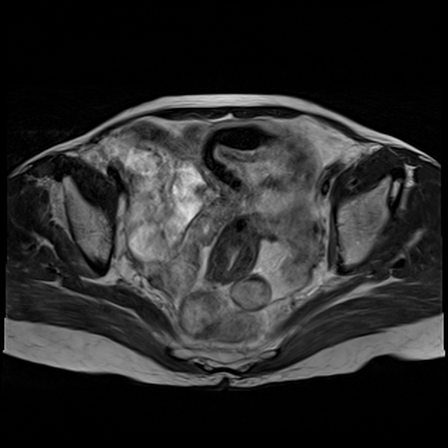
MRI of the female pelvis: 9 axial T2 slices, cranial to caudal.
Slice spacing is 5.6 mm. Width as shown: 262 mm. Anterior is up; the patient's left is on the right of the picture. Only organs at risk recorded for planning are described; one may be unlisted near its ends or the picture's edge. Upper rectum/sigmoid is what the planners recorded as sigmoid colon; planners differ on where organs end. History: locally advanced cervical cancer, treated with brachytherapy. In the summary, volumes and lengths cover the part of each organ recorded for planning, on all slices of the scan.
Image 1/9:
This image is taken about 3 cm above the center of the femoral heads. Organs at risk on this image: the urinary bladder.
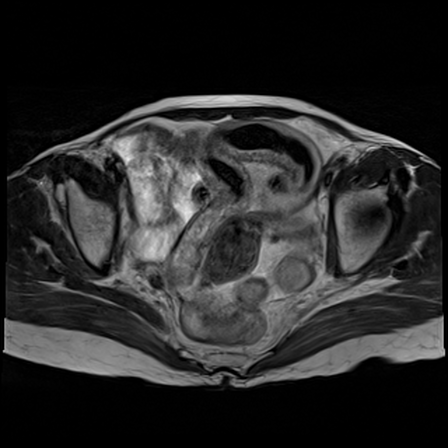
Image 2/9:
This image is taken about 2.5 cm cranial to the center of the femoral heads. Organs at risk on this slice: the urinary bladder and the upper rectum/sigmoid colon. This slice cuts the upper rectum/sigmoid colon in two places.
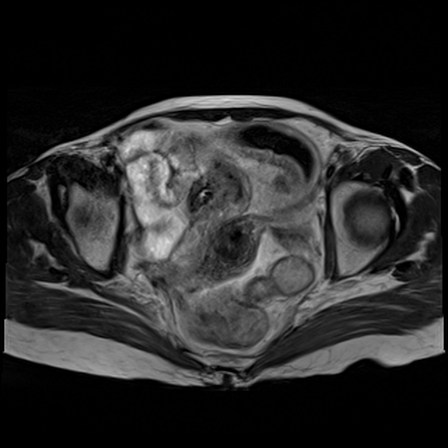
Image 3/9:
Level: about 2 cm cranial to the center of the femoral heads. This slice includes the urinary bladder, the upper rectum/sigmoid colon and the left femoral head. The upper rectum/sigmoid colon is seen across the midline.
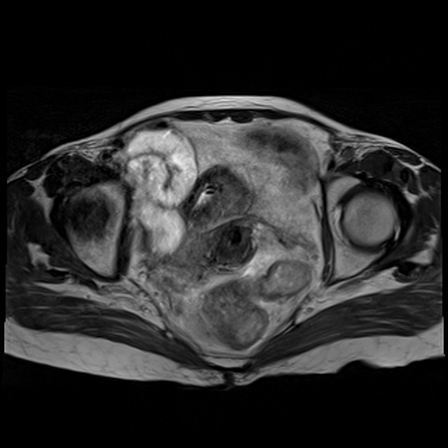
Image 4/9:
This image is taken about 1.5 cm above the center of the femoral heads. Organs at risk on this image: the urinary bladder, the upper rectum/sigmoid colon and the left femoral head. The urinary bladder is 3.8 x 3.4 cm in width and depth on this image. The upper rectum/sigmoid colon is seen across the midline.
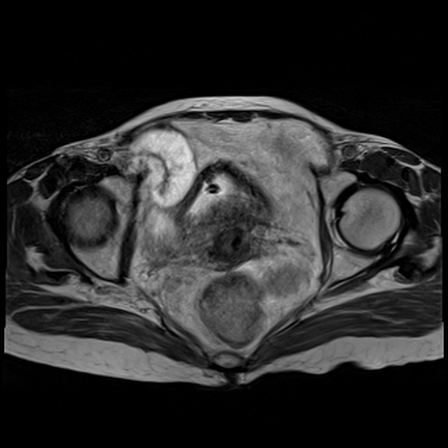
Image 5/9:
This image is taken about 1 cm cranial to the center of the femoral heads. Organs at risk on this image: the urinary bladder, the rectum and both femoral heads.
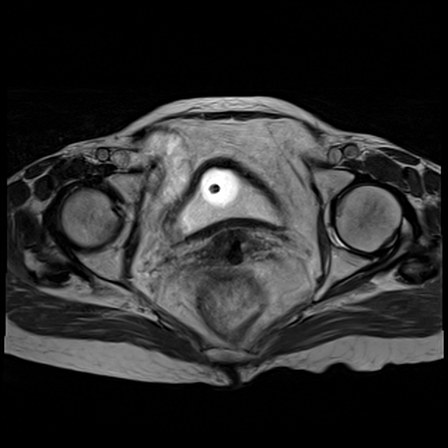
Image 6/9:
The slice passes near the center of the femoral heads. Organs at risk on this slice: the urinary bladder, the rectum and both femoral heads.
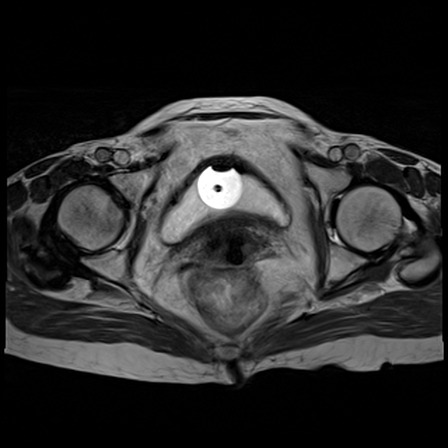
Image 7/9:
The slice passes near the widest part of the femoral heads. This slice includes the urinary bladder, the rectum and both femoral heads.
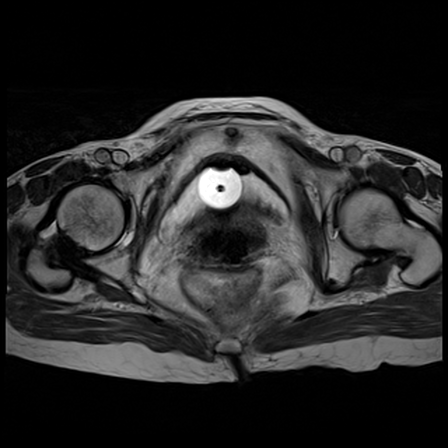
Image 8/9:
Level: about 1 cm caudal to the center of the femoral heads. Organs at risk on this slice: the urinary bladder and the rectum. The urinary bladder and the rectum lie 16 mm apart at their closest.
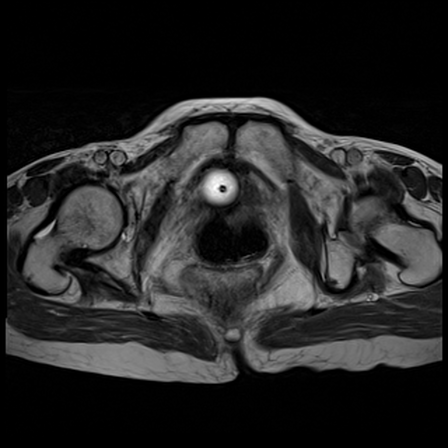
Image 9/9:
Level: about 1.5 cm below the center of the femoral heads. This slice includes the urinary bladder and the rectum. The urinary bladder measures 4.2 x 2.9 cm (width x depth).
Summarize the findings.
- The urinary bladder takes up about 56 mL and is 5.0 cm tall as recorded.
- The recorded part of the rectum is 2.5 cm tall, about 28 mL.
- Upper rectum/sigmoid colon, recorded part: about 32 mL over 1.7 cm in height.
- The rectum is deepest on image 5 (43 mm front to back).
- The femoral heads are widest near image 6.